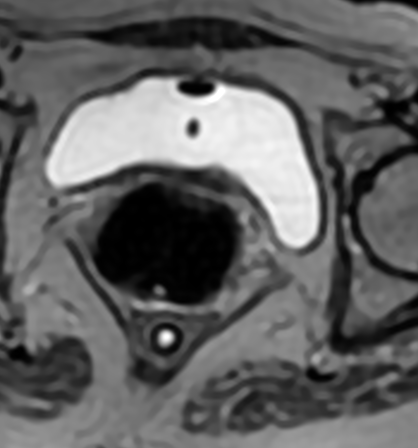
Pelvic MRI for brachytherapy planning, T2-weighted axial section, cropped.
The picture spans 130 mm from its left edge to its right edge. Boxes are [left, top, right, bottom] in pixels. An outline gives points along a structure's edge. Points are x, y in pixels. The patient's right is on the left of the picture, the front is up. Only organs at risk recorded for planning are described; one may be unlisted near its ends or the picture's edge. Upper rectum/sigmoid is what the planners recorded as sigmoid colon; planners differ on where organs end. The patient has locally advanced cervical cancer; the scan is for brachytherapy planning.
Organs at risk on this slice: the urinary bladder and the rectum.
[{"name": "urinary bladder", "at": "outline 163,72 249,77 295,103 323,187 316,244 283,247 256,199 209,173 139,170 91,189 48,185 44,154 70,103"}, {"name": "rectum", "at": "outline 139,311 211,314 218,323 180,357 158,361 149,354 134,330 132,318"}]